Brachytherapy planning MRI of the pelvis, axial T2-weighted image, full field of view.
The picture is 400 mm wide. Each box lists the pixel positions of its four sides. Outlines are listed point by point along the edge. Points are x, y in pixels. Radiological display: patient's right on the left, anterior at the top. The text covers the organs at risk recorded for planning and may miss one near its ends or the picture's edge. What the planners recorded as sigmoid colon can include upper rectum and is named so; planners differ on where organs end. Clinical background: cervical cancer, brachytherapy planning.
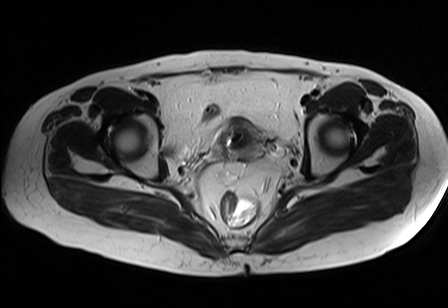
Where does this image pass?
The slice passes about 1.5 cm cranial to the center of the femoral heads.
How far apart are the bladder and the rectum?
The urinary bladder and the rectum lie 65 mm apart at their closest.
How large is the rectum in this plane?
The rectum is 3.5 x 3.4 cm in width and depth here.
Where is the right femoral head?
Box left=115, top=127, right=140, bottom=152.
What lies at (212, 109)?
Urinary bladder.
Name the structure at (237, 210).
Rectum.